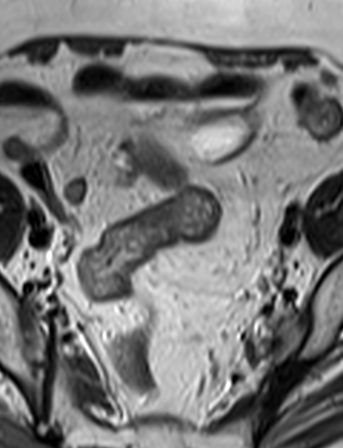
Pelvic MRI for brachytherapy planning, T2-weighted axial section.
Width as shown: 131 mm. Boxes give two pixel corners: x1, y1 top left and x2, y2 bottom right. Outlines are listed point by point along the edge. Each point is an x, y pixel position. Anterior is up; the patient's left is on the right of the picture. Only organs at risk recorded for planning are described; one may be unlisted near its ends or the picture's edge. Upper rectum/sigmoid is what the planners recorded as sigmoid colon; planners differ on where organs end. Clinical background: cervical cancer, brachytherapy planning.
The upper rectum/sigmoid colon is seen across the midline.
The upper rectum/sigmoid colon lies at outline 130,133 150,135 187,173 184,181 193,190 204,187 216,198 218,224 207,239 147,259 130,296 101,302 81,281 81,259 113,224 173,193 153,178 121,181 115,176 113,156.